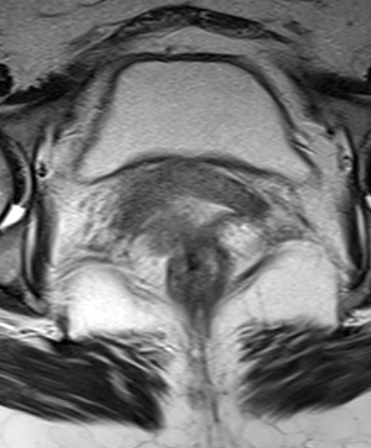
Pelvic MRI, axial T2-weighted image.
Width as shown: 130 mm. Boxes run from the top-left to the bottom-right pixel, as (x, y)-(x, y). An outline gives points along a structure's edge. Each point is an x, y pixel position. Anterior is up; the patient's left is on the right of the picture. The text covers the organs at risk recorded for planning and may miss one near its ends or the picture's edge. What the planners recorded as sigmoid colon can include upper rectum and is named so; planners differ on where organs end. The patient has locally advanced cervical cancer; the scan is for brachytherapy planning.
This slice includes the urinary bladder and the rectum. The urinary bladder measures 8.4 x 4.6 cm (width x depth). The rectum measures 2.1 x 3.1 cm (width x depth).
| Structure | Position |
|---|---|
| urinary bladder | outline (147, 54) (213, 56) (254, 72) (288, 111) (297, 147) (311, 167) (310, 179) (292, 184) (229, 163) (177, 156) (136, 161) (93, 181) (77, 179) (74, 163) (102, 104) (108, 75) |
| rectum | outline (197, 240) (220, 249) (226, 258) (222, 292) (201, 326) (192, 322) (168, 292) (172, 261) (179, 251) |